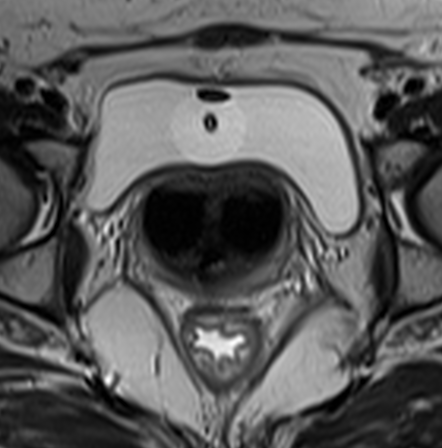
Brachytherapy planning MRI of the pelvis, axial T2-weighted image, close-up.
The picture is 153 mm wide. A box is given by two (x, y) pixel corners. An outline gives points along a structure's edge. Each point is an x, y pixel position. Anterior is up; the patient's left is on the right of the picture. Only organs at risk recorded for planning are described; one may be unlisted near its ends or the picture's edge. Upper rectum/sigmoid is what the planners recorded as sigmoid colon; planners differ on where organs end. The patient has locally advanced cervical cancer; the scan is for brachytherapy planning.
Organs at risk on this slice: the urinary bladder and the rectum. The rectum measures 31 x 26 mm (width x depth). A gap of 40 mm separates the urinary bladder from the rectum on this image.
Urinary bladder: box (88, 73)-(359, 233).
The rectum lies at box (174, 306)-(261, 381).